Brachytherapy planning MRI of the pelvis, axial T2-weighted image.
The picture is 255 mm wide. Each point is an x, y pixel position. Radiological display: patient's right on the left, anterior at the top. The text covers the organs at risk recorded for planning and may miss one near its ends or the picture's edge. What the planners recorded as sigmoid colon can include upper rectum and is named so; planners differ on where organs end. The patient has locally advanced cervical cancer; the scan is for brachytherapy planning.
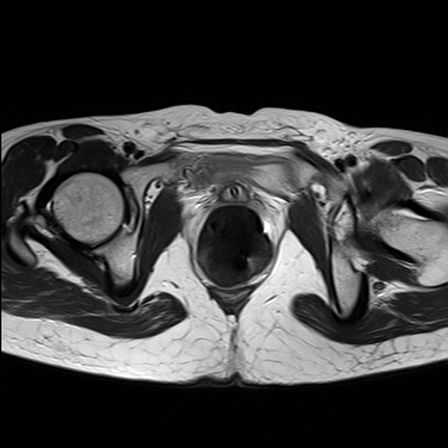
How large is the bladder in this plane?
The urinary bladder is 5.3 x 2.5 cm in width and depth on this image.
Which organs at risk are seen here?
Organs at risk on this slice: the urinary bladder and the rectum.
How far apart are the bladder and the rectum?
A gap of 54 mm separates the urinary bladder from the rectum on this image.
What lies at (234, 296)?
Rectum.
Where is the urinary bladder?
(279, 175).